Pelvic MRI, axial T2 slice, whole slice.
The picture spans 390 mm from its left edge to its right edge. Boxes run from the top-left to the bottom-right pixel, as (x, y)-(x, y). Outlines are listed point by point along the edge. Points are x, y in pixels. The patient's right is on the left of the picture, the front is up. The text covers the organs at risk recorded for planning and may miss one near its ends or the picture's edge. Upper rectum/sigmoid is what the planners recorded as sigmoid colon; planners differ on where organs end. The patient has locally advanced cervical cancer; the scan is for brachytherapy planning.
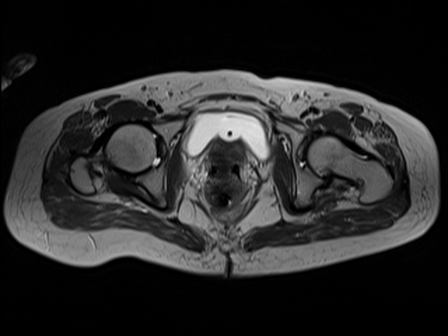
The slice passes about 1 cm below the center of the femoral heads. Organs at risk on this slice: the bladder, the rectum and the right femoral head. The bladder is 7.8 x 4.4 cm in width and depth on this image. The bladder and the rectum lie 45 mm apart at their closest.
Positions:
- Bladder: box (182, 109)-(271, 159)
- Rectum: box (211, 206)-(243, 222)
- Right femoral head: box (106, 126)-(157, 171)